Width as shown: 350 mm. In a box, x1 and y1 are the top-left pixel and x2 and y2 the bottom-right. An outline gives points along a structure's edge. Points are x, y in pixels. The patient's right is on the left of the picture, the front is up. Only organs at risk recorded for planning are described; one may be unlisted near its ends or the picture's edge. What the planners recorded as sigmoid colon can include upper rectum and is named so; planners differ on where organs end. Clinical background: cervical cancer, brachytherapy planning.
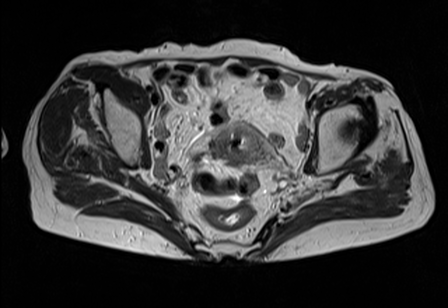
Brachytherapy planning MRI of the pelvis, T2-weighted axial section, full field of view.
Level: about 3 cm cranial to the center of the femoral heads. Organs at risk on this image: the upper rectum/sigmoid. The upper rectum/sigmoid lies across the midline.
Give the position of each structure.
The upper rectum/sigmoid lies at box x1=189 y1=171 x2=261 y2=230.